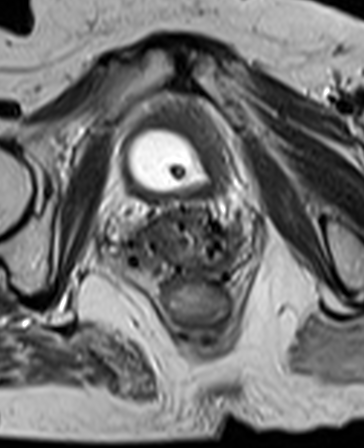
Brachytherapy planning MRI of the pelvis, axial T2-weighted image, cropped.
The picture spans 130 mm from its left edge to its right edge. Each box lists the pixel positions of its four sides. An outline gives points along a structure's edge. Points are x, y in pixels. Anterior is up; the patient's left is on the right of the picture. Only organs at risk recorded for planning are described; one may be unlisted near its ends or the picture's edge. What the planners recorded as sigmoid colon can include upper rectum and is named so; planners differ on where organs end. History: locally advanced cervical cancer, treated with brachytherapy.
Organs at risk on this image: the urinary bladder and the rectum. The rectum measures 2.2 x 1.9 cm (width x depth).
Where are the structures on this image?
The urinary bladder lies at outline (154, 105) (180, 105) (204, 117) (221, 160) (221, 183) (212, 192) (149, 198) (122, 189) (125, 143) (134, 122).
The rectum occupies outline (180, 276) (218, 279) (224, 285) (224, 311) (215, 322) (209, 325) (183, 325) (169, 313) (166, 308) (166, 285).